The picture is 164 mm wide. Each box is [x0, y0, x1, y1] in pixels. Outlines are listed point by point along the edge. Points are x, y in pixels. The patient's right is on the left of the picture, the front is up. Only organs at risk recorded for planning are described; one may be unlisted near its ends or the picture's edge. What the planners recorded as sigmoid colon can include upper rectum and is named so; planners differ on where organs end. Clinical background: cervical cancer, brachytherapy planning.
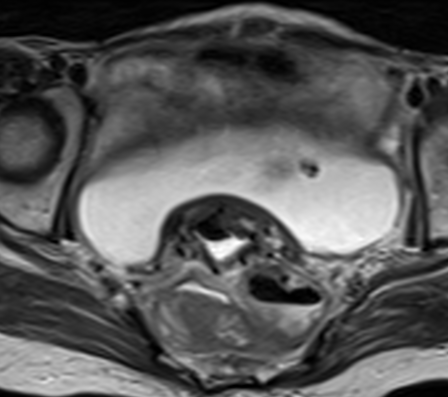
MRI of the female pelvis, T2-weighted axial section.
Organs at risk on this slice: the bladder and the upper rectum/sigmoid colon. The upper rectum/sigmoid colon is seen across the midline. The upper rectum/sigmoid colon comes within 8 mm of the bladder.
The bladder occupies outline 199,125 292,125 326,138 360,141 400,181 387,233 358,252 310,252 247,199 207,194 175,210 154,260 144,265 107,260 88,244 75,218 85,178 136,141 181,136.
The upper rectum/sigmoid colon occupies outline 265,265 284,265 323,289 326,307 307,336 276,350 175,350 159,336 151,321 151,294 159,281 207,276 225,284.